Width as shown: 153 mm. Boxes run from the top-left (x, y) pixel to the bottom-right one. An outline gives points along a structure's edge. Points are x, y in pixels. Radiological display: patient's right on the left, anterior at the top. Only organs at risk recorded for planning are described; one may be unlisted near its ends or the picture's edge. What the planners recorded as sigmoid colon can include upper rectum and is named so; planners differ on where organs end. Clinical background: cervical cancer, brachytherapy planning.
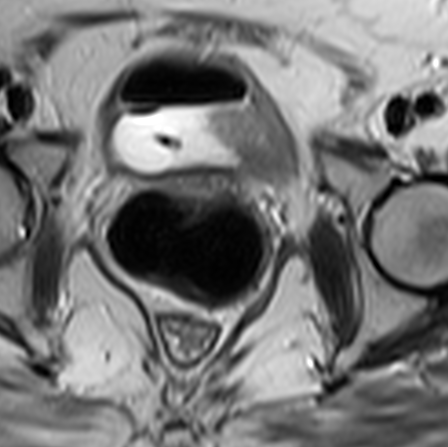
Pelvic MRI, axial T2 slice.
Organs at risk on this image: the urinary bladder and the rectum. The rectum measures 2.0 x 1.8 cm (width x depth). A gap of 48 mm separates the urinary bladder from the rectum on this image.
The urinary bladder lies at outline 165,45 206,45 253,74 293,140 297,169 290,180 271,184 246,169 140,176 111,165 100,144 103,100 129,63.
Rectum: outline 173,315 198,319 213,326 217,337 206,355 191,363 180,363 169,355 162,341 162,326.